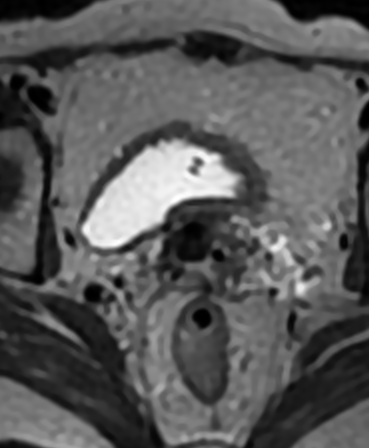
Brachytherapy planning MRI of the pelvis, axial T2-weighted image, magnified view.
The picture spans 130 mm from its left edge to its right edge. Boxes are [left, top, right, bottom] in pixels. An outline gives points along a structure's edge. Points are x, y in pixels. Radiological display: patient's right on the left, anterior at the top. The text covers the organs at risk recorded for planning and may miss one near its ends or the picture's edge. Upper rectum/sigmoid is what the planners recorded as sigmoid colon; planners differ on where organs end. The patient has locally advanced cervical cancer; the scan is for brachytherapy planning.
The urinary bladder is 6.8 x 4.6 cm in width and depth on this image.
[{"name": "urinary bladder", "at": "outline 180,120 188,122 194,134 218,134 230,140 262,166 268,180 264,206 188,202 142,244 98,248 82,240 76,222 92,186 104,174 106,158 120,146"}, {"name": "rectum", "at": "outline 198,298 210,300 226,316 226,384 212,402 194,396 174,358 174,322 184,306"}]